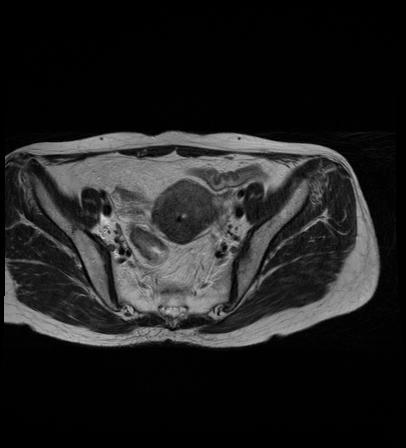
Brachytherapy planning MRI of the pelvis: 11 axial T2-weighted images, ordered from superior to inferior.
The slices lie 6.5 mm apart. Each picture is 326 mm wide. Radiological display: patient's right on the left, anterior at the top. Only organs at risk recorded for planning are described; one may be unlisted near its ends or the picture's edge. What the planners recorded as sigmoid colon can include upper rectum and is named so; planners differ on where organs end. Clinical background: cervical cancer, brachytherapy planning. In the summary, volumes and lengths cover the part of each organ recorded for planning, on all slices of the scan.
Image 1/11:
This image is taken about 5 cm cranial to the center of the femoral heads. Organs at risk on this image: the upper rectum/sigmoid colon. The upper rectum/sigmoid colon lies to the patient's right of the midline.
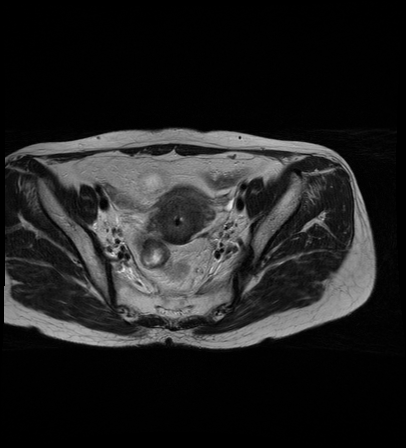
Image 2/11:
The slice passes about 4.5 cm above the center of the femoral heads. This slice includes the urinary bladder and the upper rectum/sigmoid colon. The upper rectum/sigmoid colon is seen to the patient's right of the midline.
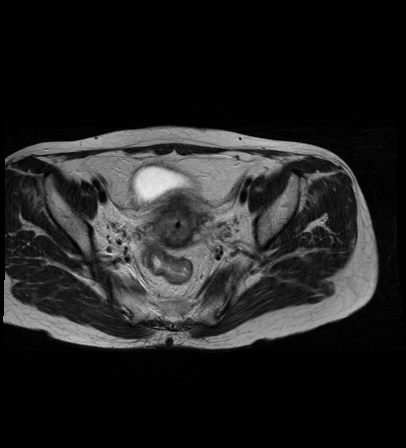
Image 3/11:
Level: about 4 cm cranial to the center of the femoral heads. This slice includes the urinary bladder and the upper rectum/sigmoid colon. The upper rectum/sigmoid colon lies across the midline.
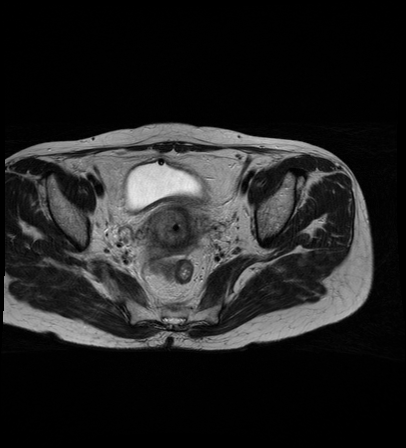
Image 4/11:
Level: about 3 cm above the center of the femoral heads. This slice includes the urinary bladder and the upper rectum/sigmoid colon. The upper rectum/sigmoid colon is seen across the midline.
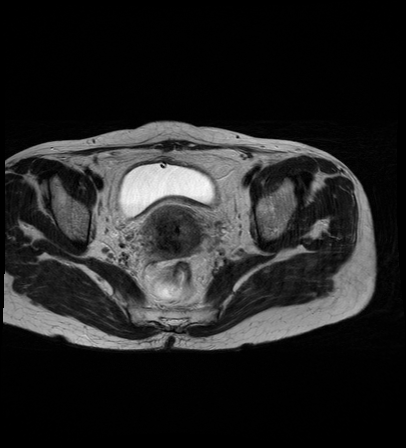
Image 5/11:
Level: about 2.5 cm above the center of the femoral heads. Organs at risk on this image: the urinary bladder and the rectum. The urinary bladder is 8.3 x 4.6 cm in width and depth on this image.
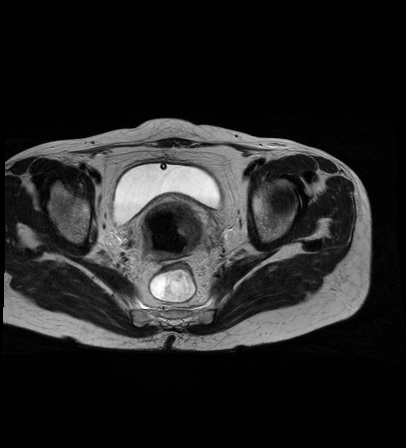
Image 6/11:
The slice passes about 2 cm cranial to the center of the femoral heads. This slice includes the urinary bladder, the rectum and the left femoral head. The rectum is 3.9 x 3.2 cm in width and depth here.
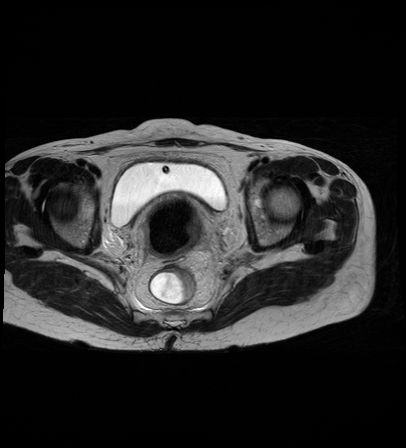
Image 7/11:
Level: about 1.5 cm above the center of the femoral heads. Organs at risk on this slice: the urinary bladder, the rectum and both femoral heads.
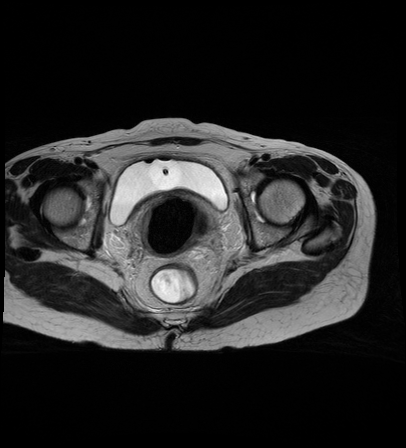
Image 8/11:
The slice passes about 0.5 cm cranial to the center of the femoral heads. This slice includes the urinary bladder, the rectum and both femoral heads.
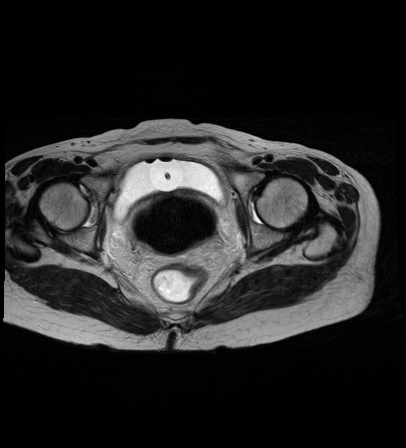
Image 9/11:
This image is taken near the center of the femoral heads. Organs at risk on this image: the urinary bladder, the rectum and both femoral heads.
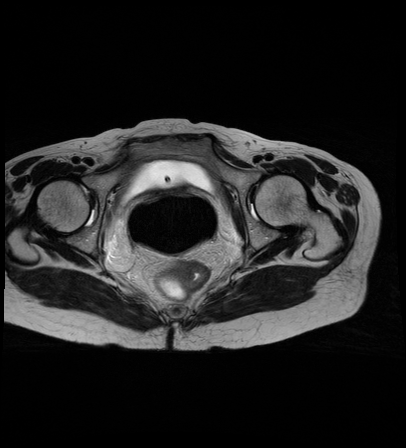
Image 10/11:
This image is taken about 0.5 cm caudal to the center of the femoral heads. Organs at risk on this image: the urinary bladder, the rectum and the right femoral head. The urinary bladder is 8.4 x 4.8 cm in width and depth on this image. The rectum is 4.6 x 3.2 cm in width and depth here.
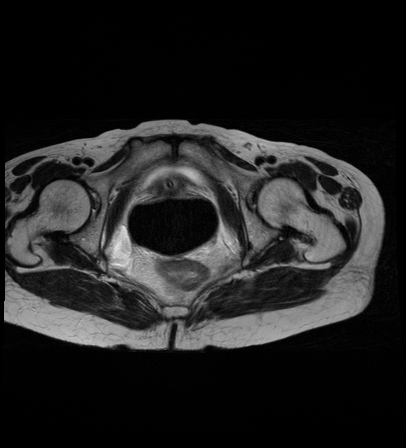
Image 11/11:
This image is taken about 1.5 cm caudal to the center of the femoral heads. Organs at risk on this image: the urinary bladder and the rectum.
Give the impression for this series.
The urinary bladder takes up about 131 mL and is 6.5 cm tall as recorded. Rectum, recorded part: about 44 mL over 4.5 cm. The recorded part of the upper rectum/sigmoid colon is 2.6 cm tall, about 16 mL. The rectum is deepest on image 5 (35 mm front to back). The femoral heads are widest near image 9.